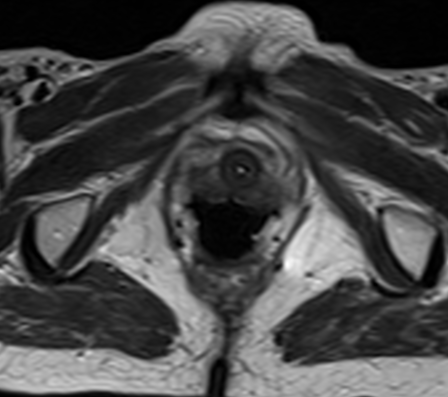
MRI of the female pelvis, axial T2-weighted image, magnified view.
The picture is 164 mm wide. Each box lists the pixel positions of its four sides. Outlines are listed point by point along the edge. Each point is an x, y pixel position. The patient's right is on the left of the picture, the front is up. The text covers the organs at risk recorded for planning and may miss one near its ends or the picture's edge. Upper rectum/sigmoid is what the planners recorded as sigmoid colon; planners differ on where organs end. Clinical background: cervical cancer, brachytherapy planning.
The rectum is 2.6 x 1.6 cm in width and depth here.
[{"name": "rectum", "at": "outline (202, 262) (207, 265) (255, 262) (260, 265) (262, 276) (241, 299) (236, 302) (220, 302) (204, 292) (194, 276) (196, 265)"}]